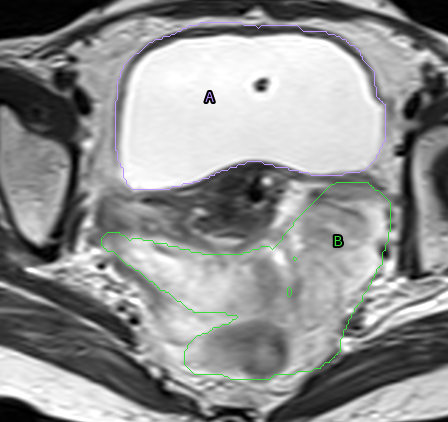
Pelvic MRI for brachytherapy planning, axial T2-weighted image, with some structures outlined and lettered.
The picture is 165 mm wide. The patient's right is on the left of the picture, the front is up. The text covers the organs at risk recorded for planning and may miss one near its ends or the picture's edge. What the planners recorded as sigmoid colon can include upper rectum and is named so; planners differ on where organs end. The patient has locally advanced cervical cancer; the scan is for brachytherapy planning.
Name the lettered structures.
A: bladder
B: upper rectum/sigmoid
The bladder measures 100 x 62 mm (width x depth). The upper rectum/sigmoid is seen across the midline. The upper rectum/sigmoid lies 3 mm from the bladder.